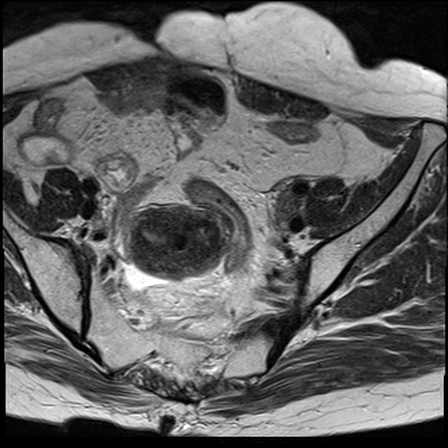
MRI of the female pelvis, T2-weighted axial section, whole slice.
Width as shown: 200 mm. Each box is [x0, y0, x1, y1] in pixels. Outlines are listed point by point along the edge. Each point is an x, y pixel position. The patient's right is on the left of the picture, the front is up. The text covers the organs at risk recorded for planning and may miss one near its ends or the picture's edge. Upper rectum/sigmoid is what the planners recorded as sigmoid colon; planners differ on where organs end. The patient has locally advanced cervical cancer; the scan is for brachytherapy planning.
Level: about 5.5 cm above the center of the femoral heads. Organs at risk on this slice: the upper rectum/sigmoid.
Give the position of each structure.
The upper rectum/sigmoid occupies outline 198,178 207,179 223,188 242,212 251,228 251,241 245,256 234,270 226,266 226,249 231,224 219,212 205,203 195,202 184,192 185,182.